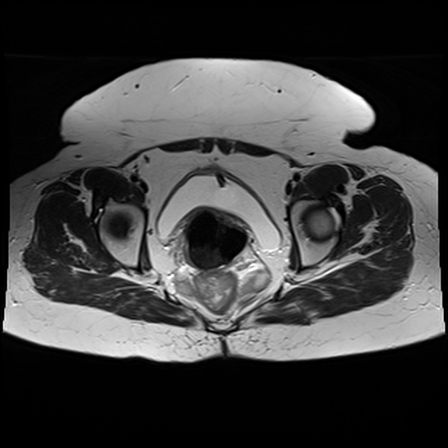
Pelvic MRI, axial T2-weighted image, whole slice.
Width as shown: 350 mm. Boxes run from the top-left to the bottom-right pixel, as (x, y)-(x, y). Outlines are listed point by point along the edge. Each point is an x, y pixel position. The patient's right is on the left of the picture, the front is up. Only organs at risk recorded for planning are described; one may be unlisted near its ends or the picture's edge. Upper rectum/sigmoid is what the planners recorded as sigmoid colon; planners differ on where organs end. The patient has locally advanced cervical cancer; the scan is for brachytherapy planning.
Level: about 2 cm cranial to the center of the femoral heads. Organs at risk on this image: the bladder, the rectum and the left femoral head. The bladder is 9.8 x 6.7 cm in width and depth on this image. The rectum is 3.3 x 3.3 cm in width and depth here.
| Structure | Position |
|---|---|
| bladder | outline (213, 164) (247, 185) (259, 199) (282, 233) (280, 241) (275, 247) (265, 248) (244, 220) (231, 212) (213, 206) (192, 207) (182, 216) (165, 241) (160, 241) (157, 219) (168, 193) (181, 178) (198, 165) |
| rectum | outline (205, 270) (230, 273) (235, 279) (233, 297) (228, 305) (221, 311) (213, 311) (207, 308) (198, 291) (195, 280) (198, 275) |
| left femoral head | outline (311, 210) (324, 212) (331, 217) (331, 228) (329, 231) (321, 238) (312, 237) (308, 231) (308, 227) (307, 226) (307, 214) |